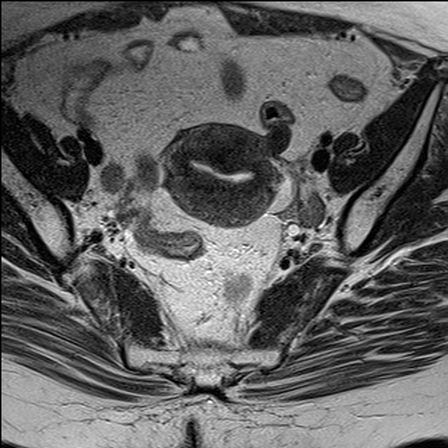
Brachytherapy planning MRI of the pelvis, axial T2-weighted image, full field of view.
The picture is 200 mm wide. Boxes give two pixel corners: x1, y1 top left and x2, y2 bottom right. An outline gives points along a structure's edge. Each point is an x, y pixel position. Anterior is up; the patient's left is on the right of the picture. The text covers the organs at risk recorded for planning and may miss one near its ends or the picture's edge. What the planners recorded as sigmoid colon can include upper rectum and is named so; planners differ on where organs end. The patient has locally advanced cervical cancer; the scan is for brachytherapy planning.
This image is taken about 5 cm cranial to the center of the femoral heads. The upper rectum/sigmoid colon lies to the patient's right of the midline.
The upper rectum/sigmoid colon is seen at outline 142,209 147,209 151,212 153,224 163,234 193,233 199,235 203,241 203,247 200,252 196,255 165,254 137,241 133,235 133,216 136,212.